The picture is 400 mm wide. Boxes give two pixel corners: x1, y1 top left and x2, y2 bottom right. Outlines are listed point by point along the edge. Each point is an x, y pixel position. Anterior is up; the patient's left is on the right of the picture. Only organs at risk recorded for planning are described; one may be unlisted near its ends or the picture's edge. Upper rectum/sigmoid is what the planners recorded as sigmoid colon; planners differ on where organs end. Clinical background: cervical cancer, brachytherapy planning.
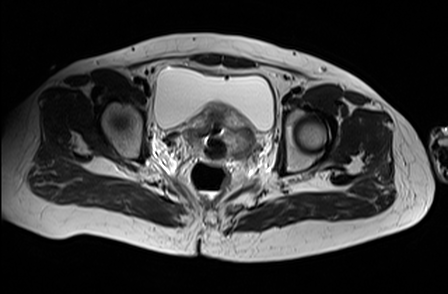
MRI of the female pelvis, axial T2-weighted image, whole slice.
The slice passes about 1.5 cm cranial to the center of the femoral heads. This slice includes the urinary bladder, the rectum and the left femoral head. The urinary bladder measures 11.0 x 5.9 cm (width x depth).
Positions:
- Urinary bladder: box x1=154 y1=66 x2=276 y2=131
- Rectum: box x1=192 y1=160 x2=229 y2=203
- Left femoral head: box x1=295 y1=119 x2=327 y2=149